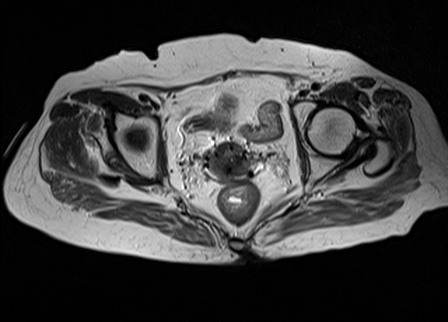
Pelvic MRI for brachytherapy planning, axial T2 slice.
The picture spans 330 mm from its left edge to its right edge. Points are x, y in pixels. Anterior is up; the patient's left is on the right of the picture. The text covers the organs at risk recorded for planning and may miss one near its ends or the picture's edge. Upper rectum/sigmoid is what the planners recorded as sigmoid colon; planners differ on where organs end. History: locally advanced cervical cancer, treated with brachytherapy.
Level: near the center of the femoral heads. The urinary bladder is 40 x 30 mm in width and depth on this image. The rectum measures 34 x 33 mm (width x depth). A gap of 37 mm separates the urinary bladder from the rectum on this image.
The urinary bladder is seen at (223, 118).
The rectum lies at (237, 203).
The left femoral head lies at (331, 132).